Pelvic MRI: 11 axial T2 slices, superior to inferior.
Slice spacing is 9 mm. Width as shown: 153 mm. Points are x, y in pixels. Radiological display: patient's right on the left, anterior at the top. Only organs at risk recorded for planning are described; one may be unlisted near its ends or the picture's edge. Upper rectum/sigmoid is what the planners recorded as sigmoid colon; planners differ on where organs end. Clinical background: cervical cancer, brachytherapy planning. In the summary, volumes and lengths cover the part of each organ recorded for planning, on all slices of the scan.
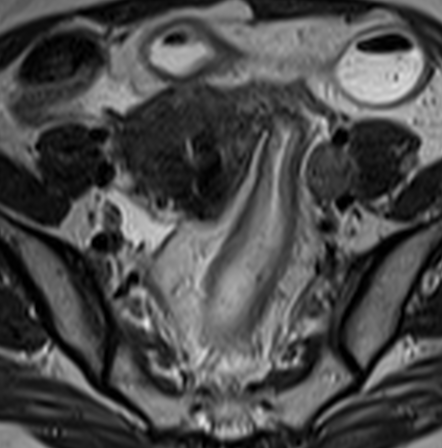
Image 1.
Points: upper rectum/sigmoid (238, 282).
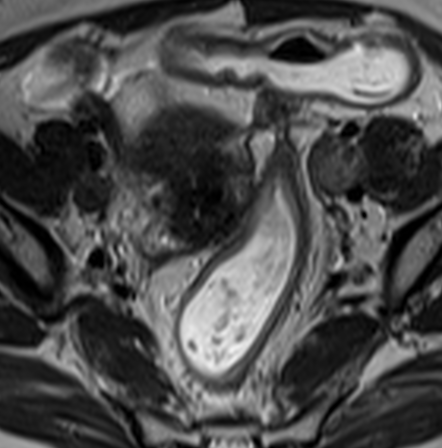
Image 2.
Points: bladder (140, 99), upper rectum/sigmoid (225, 326). The upper rectum/sigmoid lies across the midline.
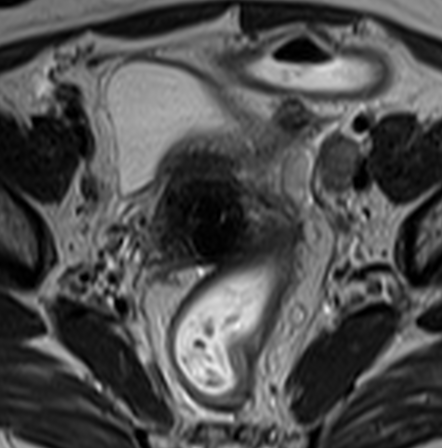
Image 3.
Points: bladder (159, 108), upper rectum/sigmoid (213, 336). The bladder measures 4.9 x 4.8 cm (width x depth). The upper rectum/sigmoid is seen across the midline.
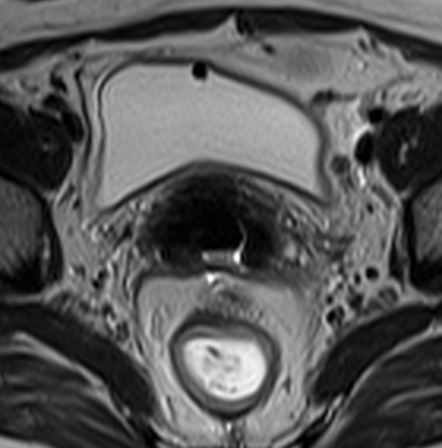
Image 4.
Points: bladder (153, 118), rectum (225, 364). The bladder is 8.1 x 5.3 cm in width and depth on this image. The rectum is 3.9 x 3.6 cm in width and depth here.
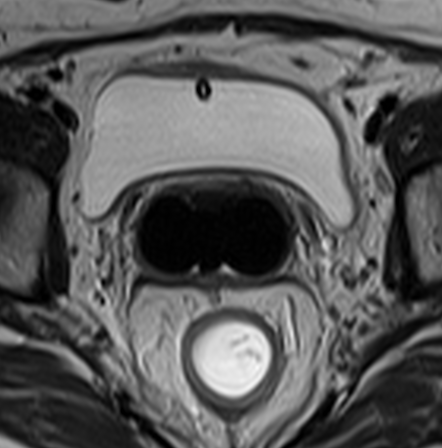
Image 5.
Points: bladder (156, 118), rectum (232, 358). The bladder measures 9.5 x 5.7 cm (width x depth).
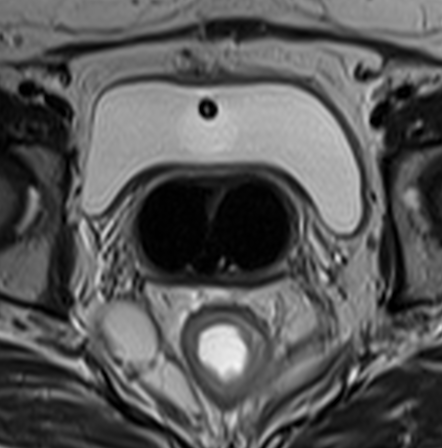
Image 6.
Points: bladder (143, 121), rectum (225, 345).
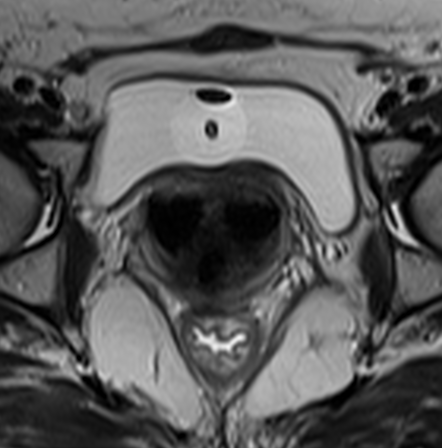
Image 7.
Points: bladder (146, 127), rectum (222, 342). The rectum is 2.7 x 2.4 cm in width and depth here.
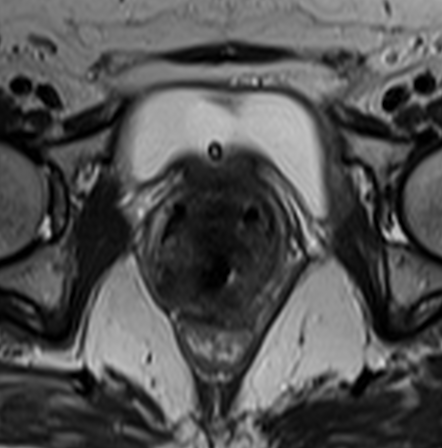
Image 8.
Points: bladder (194, 121), rectum (213, 342). The bladder is 7.4 x 4.8 cm in width and depth on this image. The rectum is 2.6 x 1.8 cm in width and depth here.
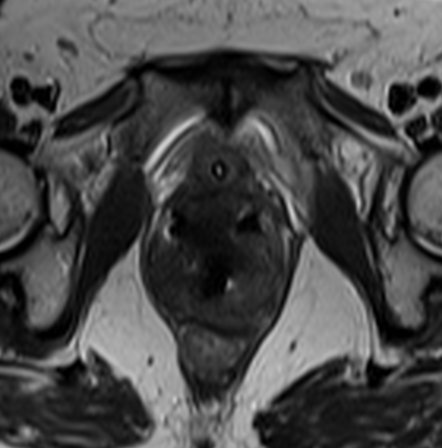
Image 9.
Points: rectum (206, 352). The rectum is 2.3 x 1.8 cm in width and depth here.
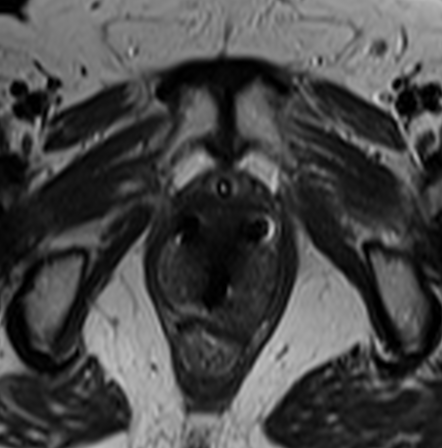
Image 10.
Points: rectum (200, 355).
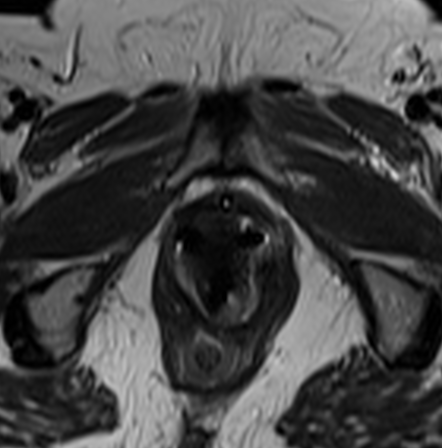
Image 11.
Points: rectum (200, 358).
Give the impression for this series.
The bladder takes up about 149 mL and is 6.0 cm tall as recorded. The recorded part of the rectum is 6.9 cm tall, about 43 mL. Upper rectum/sigmoid, recorded part: about 44 mL over 2.7 cm in height. The rectum is deepest on image 4 (36 mm front to back).